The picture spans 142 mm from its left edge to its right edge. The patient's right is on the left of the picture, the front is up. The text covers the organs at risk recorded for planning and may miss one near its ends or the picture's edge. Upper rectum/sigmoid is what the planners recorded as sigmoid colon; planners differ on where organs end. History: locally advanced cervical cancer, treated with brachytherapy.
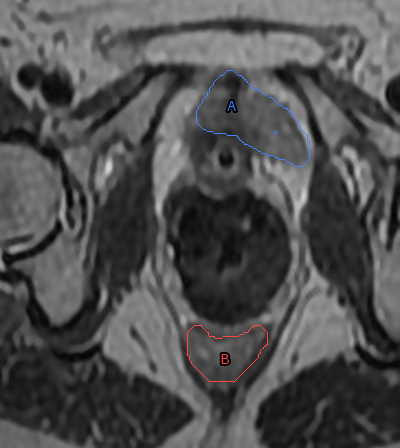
Pelvic MRI, axial T2 slice, with lettered outlines.
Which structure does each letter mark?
A: bladder
B: rectum
The bladder is 41 x 34 mm in width and depth on this image. The rectum measures 29 x 20 mm (width x depth). A gap of 58 mm separates the bladder from the rectum on this image.